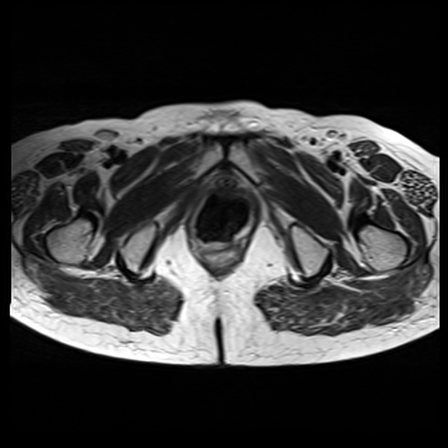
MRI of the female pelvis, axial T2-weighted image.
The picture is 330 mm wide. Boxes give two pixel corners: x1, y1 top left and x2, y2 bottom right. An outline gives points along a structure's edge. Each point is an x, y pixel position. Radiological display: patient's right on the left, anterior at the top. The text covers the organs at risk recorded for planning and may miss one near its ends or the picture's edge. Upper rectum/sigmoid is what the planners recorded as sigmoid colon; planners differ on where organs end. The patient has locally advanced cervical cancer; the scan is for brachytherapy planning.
The slice passes about 4 cm caudal to the center of the femoral heads. This slice includes the rectum. The rectum is 29 x 16 mm in width and depth here.
[{"name": "rectum", "at": "outline 235,247 241,248 242,252 240,258 228,266 217,268 206,262 205,259 206,255 209,254 216,254 221,251 231,249"}]